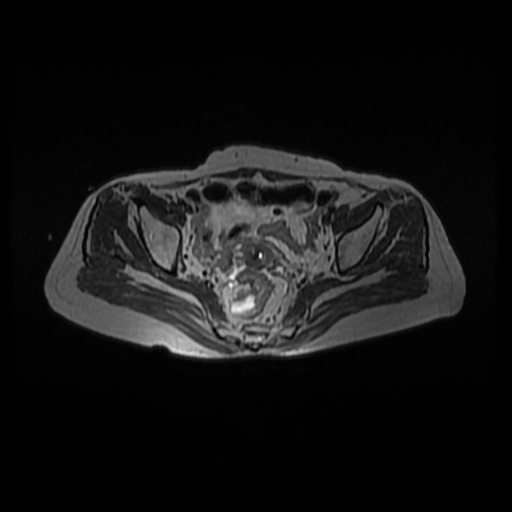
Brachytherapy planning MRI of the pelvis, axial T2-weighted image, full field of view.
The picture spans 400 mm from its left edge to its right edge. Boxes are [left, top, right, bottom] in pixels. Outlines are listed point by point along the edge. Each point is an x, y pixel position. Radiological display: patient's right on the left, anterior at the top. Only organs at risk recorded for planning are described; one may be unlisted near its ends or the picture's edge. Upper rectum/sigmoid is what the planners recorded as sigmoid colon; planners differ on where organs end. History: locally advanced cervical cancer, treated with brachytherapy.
This image is taken about 3 cm cranial to the center of the femoral heads. The urinary bladder is 9 x 7 mm in width and depth on this image. The upper rectum/sigmoid is seen across the midline.
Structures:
- Urinary bladder: box [273, 207, 283, 215]
- Upper rectum/sigmoid: box [231, 270, 273, 317]